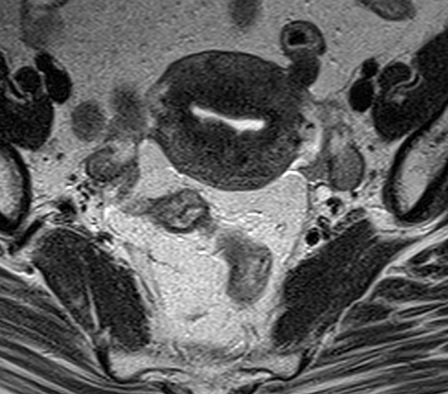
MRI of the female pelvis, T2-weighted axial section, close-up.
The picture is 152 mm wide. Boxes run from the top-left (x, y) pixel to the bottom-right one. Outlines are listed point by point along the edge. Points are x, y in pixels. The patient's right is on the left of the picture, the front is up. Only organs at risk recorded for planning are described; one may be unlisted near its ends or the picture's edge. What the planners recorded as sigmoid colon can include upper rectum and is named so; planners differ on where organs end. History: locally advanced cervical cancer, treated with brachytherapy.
The upper rectum/sigmoid colon appears as two separate parts on this slice.
[{"name": "upper rectum/sigmoid colon (part 1)", "at": "outline 183,190 192,190 205,199 203,223 190,230 175,230 149,218 148,206 155,197"}, {"name": "upper rectum/sigmoid colon (part 2)", "at": "outline 230,232 243,236 252,245 263,247 269,252 269,269 262,293 251,302 236,300 227,291 227,276 232,262 225,247 225,238"}]